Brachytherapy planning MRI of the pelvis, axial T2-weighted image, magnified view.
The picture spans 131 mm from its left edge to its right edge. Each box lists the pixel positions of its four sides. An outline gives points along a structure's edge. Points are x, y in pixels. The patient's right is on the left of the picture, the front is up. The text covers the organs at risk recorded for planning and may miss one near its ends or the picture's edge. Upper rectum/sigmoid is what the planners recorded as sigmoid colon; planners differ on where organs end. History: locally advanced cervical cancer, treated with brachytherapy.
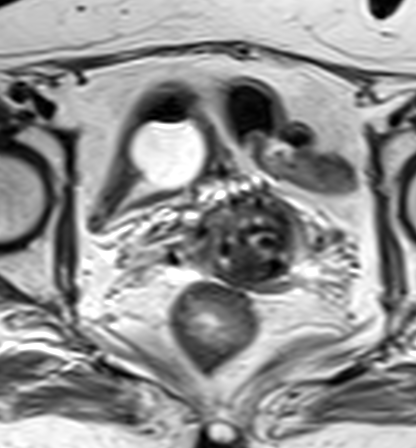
The urinary bladder measures 4.5 x 4.8 cm (width x depth).
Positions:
- Urinary bladder: outline (172, 80) (185, 83) (200, 99) (200, 115) (229, 153) (226, 169) (185, 194) (150, 200) (118, 216) (106, 229) (96, 229) (90, 223) (90, 210) (115, 172) (121, 140) (144, 93) (153, 83)
- Rectum: outline (191, 283) (235, 286) (251, 302) (251, 337) (210, 371) (197, 365) (172, 324) (175, 299)